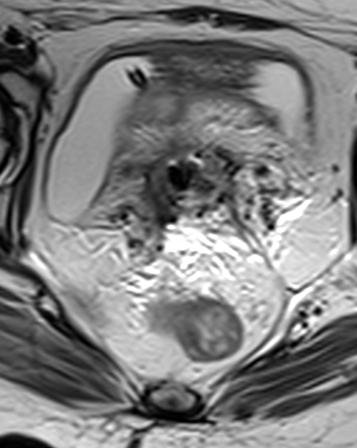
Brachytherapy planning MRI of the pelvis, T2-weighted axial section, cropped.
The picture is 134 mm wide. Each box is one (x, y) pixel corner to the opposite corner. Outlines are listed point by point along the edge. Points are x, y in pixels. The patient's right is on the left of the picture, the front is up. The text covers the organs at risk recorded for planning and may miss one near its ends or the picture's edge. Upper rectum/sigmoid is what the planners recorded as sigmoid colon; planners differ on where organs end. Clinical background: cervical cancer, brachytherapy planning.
The rectum measures 35 x 26 mm (width x depth). The bladder and the rectum lie 42 mm apart at their closest.
Bladder: outline 148,40 246,40 294,57 314,94 311,139 294,145 252,100 230,91 193,83 151,86 114,142 94,201 74,221 60,224 43,207 43,184 49,142 69,108 71,88 111,46.
The rectum occupies box (147, 291) to (239, 357).